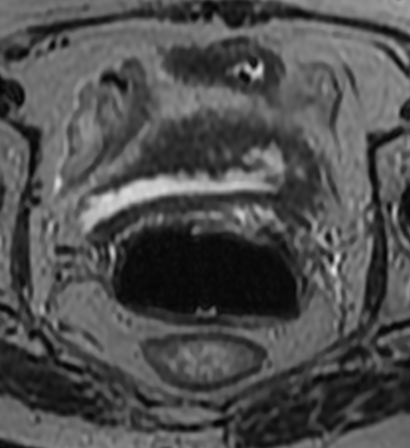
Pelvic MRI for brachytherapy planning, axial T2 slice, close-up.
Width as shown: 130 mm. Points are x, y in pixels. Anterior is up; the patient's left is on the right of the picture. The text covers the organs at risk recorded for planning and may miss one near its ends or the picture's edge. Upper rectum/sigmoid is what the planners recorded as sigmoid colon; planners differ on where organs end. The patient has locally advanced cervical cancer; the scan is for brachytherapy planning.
This slice includes the urinary bladder and the rectum. The urinary bladder and the rectum lie 32 mm apart at their closest. This slice cuts the urinary bladder in two places.
The urinary bladder (part 1) lies at (202, 158).
Urinary bladder (part 2): (243, 64).
The rectum lies at (192, 360).